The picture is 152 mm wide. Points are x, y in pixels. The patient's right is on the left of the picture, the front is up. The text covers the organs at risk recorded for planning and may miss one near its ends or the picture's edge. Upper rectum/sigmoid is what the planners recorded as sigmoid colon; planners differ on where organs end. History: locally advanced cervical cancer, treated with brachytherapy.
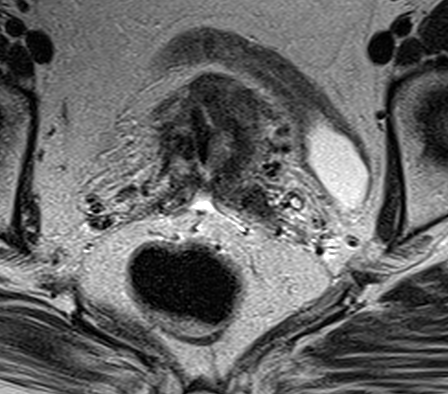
MRI of the female pelvis, T2-weighted axial section, close-up.
Organs at risk on this slice: the urinary bladder and the rectum. The urinary bladder is 7.5 x 6.4 cm in width and depth on this image. The rectum measures 4.0 x 3.4 cm (width x depth).
Structures:
- Urinary bladder: (335, 157)
- Rectum: (194, 291)